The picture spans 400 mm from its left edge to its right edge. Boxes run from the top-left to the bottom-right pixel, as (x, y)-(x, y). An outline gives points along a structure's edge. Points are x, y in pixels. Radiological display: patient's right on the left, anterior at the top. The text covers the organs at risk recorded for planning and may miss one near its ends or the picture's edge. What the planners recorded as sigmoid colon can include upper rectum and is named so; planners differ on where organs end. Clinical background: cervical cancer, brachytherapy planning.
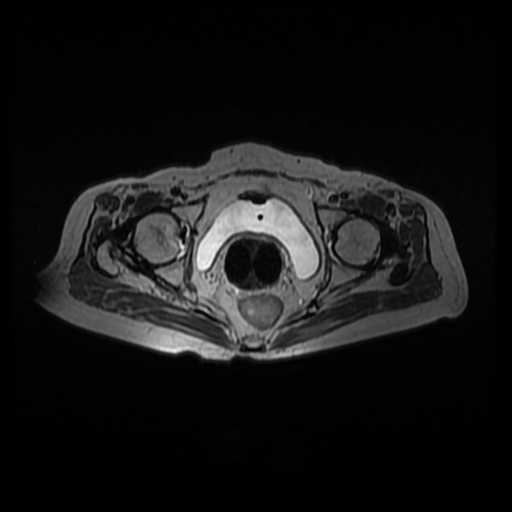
Pelvic MRI, axial T2-weighted image.
The slice passes near the center of the femoral heads. The rectum is 3.4 x 2.7 cm in width and depth here. A gap of 21 mm separates the bladder from the rectum on this image. On this section the femoral heads are 4.0 cm (right) and 3.6 cm (left) across.
[{"name": "bladder", "at": "outline (244, 190) (278, 194) (295, 207) (321, 248) (321, 265) (313, 276) (306, 280) (297, 277) (288, 251) (277, 239) (247, 232) (237, 233) (223, 247) (210, 269) (196, 269) (196, 246) (203, 231) (215, 213)"}, {"name": "rectum", "at": "outline (252, 295) (269, 295) (281, 299) (282, 309) (274, 324) (266, 328) (259, 328) (242, 315) (239, 310) (239, 302) (241, 299) (249, 298)"}, {"name": "right femoral head", "at": "outline (153, 214) (164, 214) (172, 218) (178, 229) (176, 250) (173, 256) (161, 262) (148, 261) (139, 253) (135, 244) (136, 229) (139, 221) (142, 217)"}, {"name": "left femoral head", "at": "outline (349, 220) (364, 220) (375, 227) (377, 231) (377, 239) (371, 254) (364, 263) (347, 261) (339, 255) (335, 248) (339, 232)"}]